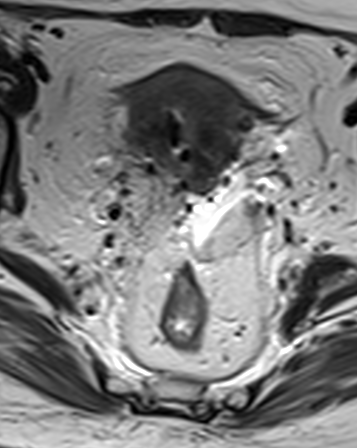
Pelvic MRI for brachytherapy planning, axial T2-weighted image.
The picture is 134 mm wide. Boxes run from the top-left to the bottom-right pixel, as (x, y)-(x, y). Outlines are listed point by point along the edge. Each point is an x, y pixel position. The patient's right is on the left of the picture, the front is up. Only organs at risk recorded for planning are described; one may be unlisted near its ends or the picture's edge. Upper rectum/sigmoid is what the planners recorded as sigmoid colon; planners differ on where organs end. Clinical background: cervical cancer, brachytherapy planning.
Organs at risk on this image: the rectum. The rectum is 1.6 x 3.2 cm in width and depth here.
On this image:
- Rectum: outline (184, 263) (204, 294) (198, 337) (190, 345) (179, 345) (165, 331) (167, 303)